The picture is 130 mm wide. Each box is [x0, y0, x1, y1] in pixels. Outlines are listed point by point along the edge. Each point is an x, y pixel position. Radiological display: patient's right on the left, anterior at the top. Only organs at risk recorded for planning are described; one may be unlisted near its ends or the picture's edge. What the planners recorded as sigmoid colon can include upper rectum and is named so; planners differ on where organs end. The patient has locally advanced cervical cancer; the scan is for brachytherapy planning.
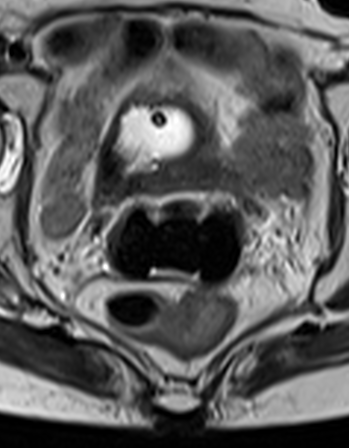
Pelvic MRI, T2-weighted axial section, magnified view.
Organs at risk on this image: the urinary bladder and the rectum. The rectum is 4.8 x 2.5 cm in width and depth here. A gap of 30 mm separates the urinary bladder from the rectum on this image.
The urinary bladder is seen at outline 133,89 192,101 210,113 221,133 221,163 248,183 262,207 257,221 230,195 212,189 127,195 113,207 92,201 104,136 116,107.
The rectum is seen at outline 118,289 154,289 177,301 224,295 233,304 233,324 201,354 174,354 107,321 107,301.